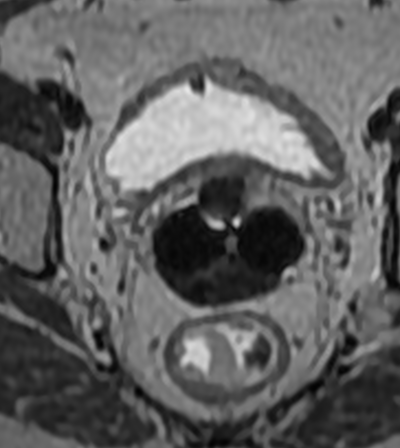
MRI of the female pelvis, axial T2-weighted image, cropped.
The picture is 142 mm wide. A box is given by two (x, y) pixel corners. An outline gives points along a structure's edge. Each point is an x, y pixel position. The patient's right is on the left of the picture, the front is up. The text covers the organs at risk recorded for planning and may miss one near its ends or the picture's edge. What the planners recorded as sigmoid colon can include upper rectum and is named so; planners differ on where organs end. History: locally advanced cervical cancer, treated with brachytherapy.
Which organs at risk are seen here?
Organs at risk on this slice: the bladder and the rectum.
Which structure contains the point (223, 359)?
Rectum.
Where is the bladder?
Box (99, 57)-(346, 201).
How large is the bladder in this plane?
The bladder is 8.8 x 5.2 cm in width and depth on this image.
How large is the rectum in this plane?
The rectum is 4.5 x 3.4 cm in width and depth here.